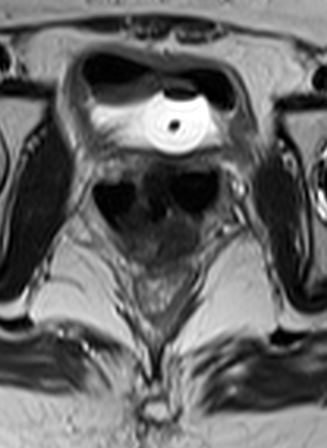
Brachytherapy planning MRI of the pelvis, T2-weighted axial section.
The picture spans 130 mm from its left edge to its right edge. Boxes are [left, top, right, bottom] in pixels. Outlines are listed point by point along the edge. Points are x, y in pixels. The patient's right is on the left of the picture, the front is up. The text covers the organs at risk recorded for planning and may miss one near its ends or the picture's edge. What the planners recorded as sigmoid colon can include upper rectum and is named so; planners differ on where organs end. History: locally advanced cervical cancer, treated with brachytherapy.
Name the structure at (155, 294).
Rectum.
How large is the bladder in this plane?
The bladder measures 7.6 x 4.6 cm (width x depth).
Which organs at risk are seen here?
Organs at risk on this image: the bladder and the rectum.
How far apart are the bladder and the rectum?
The bladder and the rectum lie 46 mm apart at their closest.
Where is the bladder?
Outline 96,45 155,55 212,55 231,64 256,114 250,152 231,159 218,149 155,152 133,146 114,155 89,155 80,146 67,105 67,64.